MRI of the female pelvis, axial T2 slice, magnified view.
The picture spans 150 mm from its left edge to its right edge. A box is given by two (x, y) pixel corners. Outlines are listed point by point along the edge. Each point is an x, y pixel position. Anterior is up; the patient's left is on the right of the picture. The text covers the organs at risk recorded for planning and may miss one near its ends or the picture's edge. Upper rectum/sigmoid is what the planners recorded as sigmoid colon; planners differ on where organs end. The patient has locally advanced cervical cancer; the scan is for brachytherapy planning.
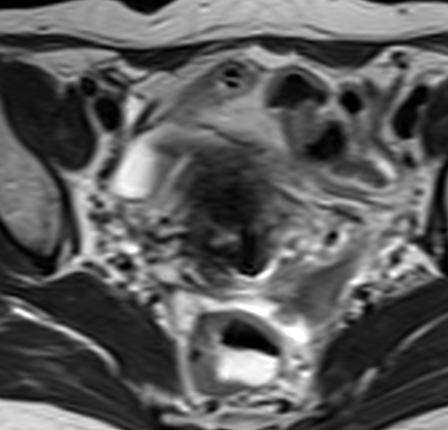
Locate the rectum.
Outline (205, 313) (264, 319) (285, 341) (285, 375) (273, 387) (202, 387) (190, 372) (190, 341).
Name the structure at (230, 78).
Bladder.
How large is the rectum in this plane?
The rectum measures 3.3 x 2.7 cm (width x depth).
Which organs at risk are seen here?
Organs at risk on this image: the bladder and the rectum.
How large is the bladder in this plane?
The bladder measures 1.4 x 1.1 cm (width x depth).